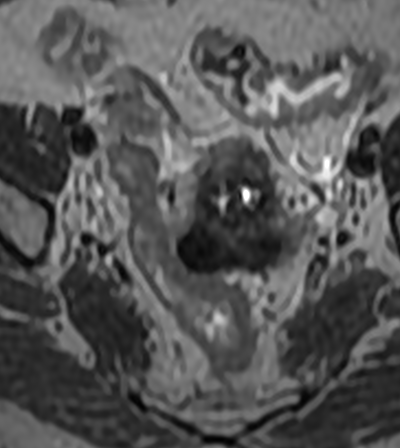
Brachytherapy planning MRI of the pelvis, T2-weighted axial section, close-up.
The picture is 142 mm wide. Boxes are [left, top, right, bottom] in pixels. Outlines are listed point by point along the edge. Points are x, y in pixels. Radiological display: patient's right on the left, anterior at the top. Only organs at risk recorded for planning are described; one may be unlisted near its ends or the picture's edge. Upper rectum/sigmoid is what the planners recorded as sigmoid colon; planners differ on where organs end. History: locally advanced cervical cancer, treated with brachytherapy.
This slice includes the upper rectum/sigmoid.
The upper rectum/sigmoid occupies outline 115,146 128,146 135,152 146,148 152,154 159,216 190,269 198,275 225,275 251,295 255,304 255,350 236,372 218,372 207,363 141,269 130,236 130,207 121,185 108,170 108,152.